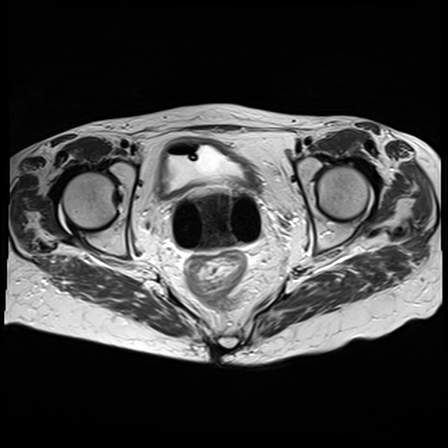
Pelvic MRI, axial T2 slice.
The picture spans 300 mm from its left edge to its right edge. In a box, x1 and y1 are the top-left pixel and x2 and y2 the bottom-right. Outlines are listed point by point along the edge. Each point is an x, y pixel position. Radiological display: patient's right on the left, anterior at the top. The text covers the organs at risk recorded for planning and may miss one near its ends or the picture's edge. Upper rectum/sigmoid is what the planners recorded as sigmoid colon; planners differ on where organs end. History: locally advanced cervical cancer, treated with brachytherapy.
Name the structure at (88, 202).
Right femoral head.
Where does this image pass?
Level: about 1.5 cm cranial to the center of the femoral heads.
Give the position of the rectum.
Box x1=183 y1=249 x2=247 y2=310.
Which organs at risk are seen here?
Organs at risk on this image: the urinary bladder, the rectum and both femoral heads.
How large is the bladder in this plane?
The urinary bladder is 72 x 42 mm in width and depth on this image.
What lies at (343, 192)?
Left femoral head.